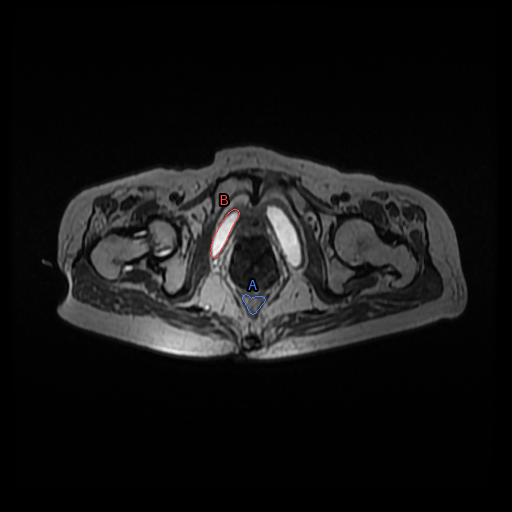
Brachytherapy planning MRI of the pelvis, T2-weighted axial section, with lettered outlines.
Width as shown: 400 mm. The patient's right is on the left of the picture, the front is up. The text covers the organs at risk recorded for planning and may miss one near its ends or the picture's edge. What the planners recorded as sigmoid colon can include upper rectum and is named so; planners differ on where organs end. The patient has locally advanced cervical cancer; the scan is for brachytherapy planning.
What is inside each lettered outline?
A: rectum
B: bladder
This image is taken about 1.5 cm caudal to the center of the femoral heads. The rectum is 19 x 16 mm in width and depth here. The bladder and the rectum lie 32 mm apart at their closest. The bladder appears as two separate parts on this slice.